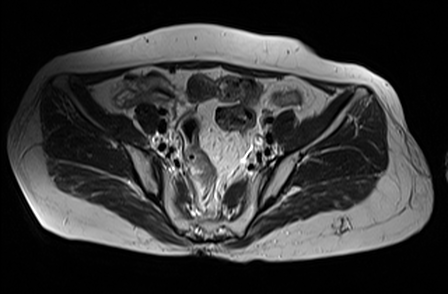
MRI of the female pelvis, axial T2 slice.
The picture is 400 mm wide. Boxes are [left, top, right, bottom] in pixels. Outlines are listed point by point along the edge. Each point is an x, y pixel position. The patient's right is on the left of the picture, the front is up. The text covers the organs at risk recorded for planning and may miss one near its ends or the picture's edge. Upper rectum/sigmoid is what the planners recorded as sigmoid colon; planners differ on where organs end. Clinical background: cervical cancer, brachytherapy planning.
Level: about 7 cm above the center of the femoral heads. The upper rectum/sigmoid is seen to the patient's right of the midline.
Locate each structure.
The upper rectum/sigmoid occupies box [178, 113, 215, 208].